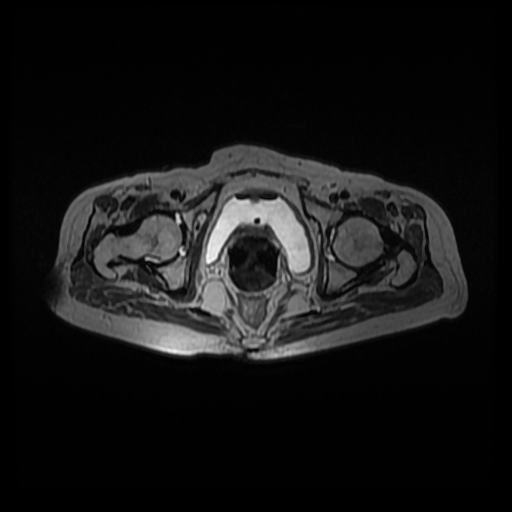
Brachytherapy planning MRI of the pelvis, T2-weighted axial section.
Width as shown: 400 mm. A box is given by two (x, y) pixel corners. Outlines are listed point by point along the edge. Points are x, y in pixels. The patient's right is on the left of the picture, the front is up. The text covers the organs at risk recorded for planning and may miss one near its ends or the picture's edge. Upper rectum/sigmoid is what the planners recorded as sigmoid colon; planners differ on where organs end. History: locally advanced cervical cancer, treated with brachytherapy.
This image is taken about 0.5 cm below the center of the femoral heads. This slice includes the urinary bladder, the rectum and the left femoral head. The urinary bladder is 8.5 x 6.9 cm in width and depth on this image.
The urinary bladder lies at box (206, 187)-(314, 274).
The rectum lies at box (237, 293)-(267, 325).
Left femoral head: box (331, 219)-(381, 264).